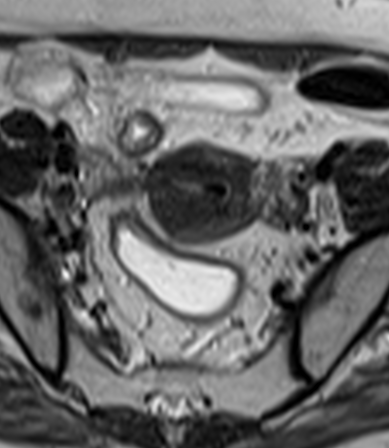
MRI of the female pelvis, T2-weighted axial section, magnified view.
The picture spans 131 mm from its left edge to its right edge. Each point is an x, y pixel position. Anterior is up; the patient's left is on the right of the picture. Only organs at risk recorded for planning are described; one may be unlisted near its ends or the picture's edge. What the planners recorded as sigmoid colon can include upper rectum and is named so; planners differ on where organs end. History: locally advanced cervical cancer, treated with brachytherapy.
The upper rectum/sigmoid colon lies across the midline.
[{"name": "upper rectum/sigmoid colon", "at": "(187, 287)"}]